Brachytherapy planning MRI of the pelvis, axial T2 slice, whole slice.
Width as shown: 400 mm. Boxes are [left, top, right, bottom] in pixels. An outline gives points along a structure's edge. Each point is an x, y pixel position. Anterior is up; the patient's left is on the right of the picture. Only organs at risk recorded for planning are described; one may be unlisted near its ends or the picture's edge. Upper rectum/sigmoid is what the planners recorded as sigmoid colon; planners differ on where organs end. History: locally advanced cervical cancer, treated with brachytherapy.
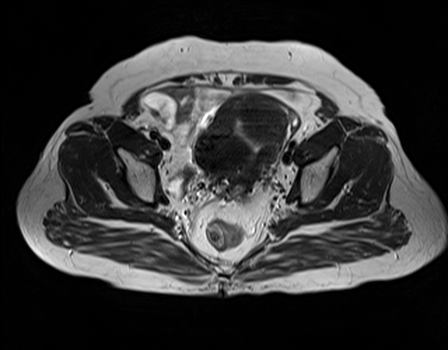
This image is taken about 2.5 cm above the center of the femoral heads. Organs at risk on this slice: the bladder and the rectum. The bladder measures 2.5 x 3.2 cm (width x depth).
On this image:
- Bladder: outline 186,164 193,170 193,174 185,185 185,195 181,199 175,199 167,192 167,182
- Rectum: outline 216,217 220,217 235,227 241,227 244,230 244,238 237,247 219,251 209,242 206,238 206,230 210,221